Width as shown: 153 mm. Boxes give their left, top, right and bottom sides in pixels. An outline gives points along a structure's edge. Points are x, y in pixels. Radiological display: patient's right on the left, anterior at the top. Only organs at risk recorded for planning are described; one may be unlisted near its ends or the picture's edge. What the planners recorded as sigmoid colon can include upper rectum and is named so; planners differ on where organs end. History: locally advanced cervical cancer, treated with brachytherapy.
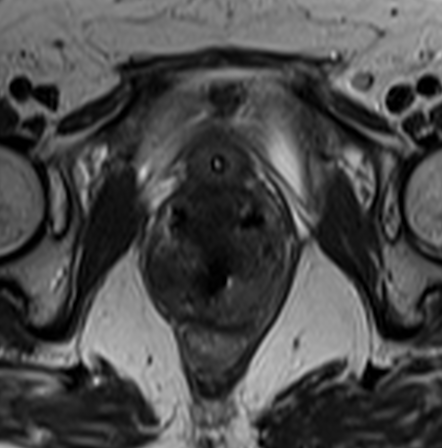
Pelvic MRI, T2-weighted axial section, cropped.
The rectum is 2.3 x 1.6 cm in width and depth here.
Rectum: box left=180, top=322, right=245, bottom=369.